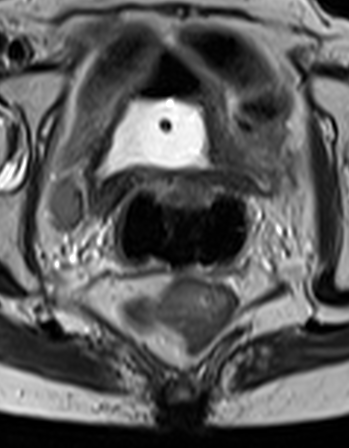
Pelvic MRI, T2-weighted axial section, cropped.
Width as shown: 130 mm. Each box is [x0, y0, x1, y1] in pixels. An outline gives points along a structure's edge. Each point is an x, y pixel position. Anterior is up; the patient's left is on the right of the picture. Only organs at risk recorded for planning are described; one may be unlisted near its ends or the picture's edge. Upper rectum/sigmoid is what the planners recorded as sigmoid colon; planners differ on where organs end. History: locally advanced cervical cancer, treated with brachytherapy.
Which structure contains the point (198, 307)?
Rectum.
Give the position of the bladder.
Outline 160,51 183,54 221,92 221,121 239,145 254,186 236,192 183,174 139,171 104,212 95,212 89,207 92,160 118,101.
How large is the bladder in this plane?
The bladder measures 62 x 61 mm (width x depth).
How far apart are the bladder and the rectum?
The bladder and the rectum lie 32 mm apart at their closest.
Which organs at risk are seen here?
This slice includes the bladder and the rectum.